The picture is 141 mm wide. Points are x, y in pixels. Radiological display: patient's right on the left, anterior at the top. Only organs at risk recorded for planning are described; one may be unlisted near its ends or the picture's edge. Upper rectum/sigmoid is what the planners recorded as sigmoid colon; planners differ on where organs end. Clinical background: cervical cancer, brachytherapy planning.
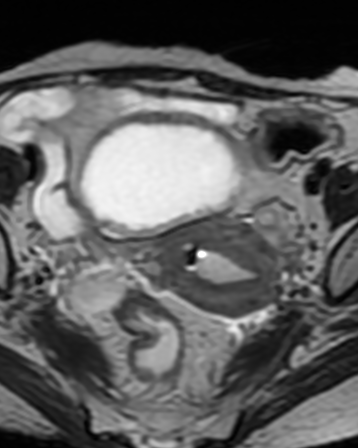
MRI of the female pelvis, T2-weighted axial section.
This slice includes the urinary bladder and the upper rectum/sigmoid. The urinary bladder is 6.8 x 4.6 cm in width and depth on this image. The upper rectum/sigmoid is seen to the patient's right of the midline.
Urinary bladder: (145, 172).
The upper rectum/sigmoid lies at (156, 352).